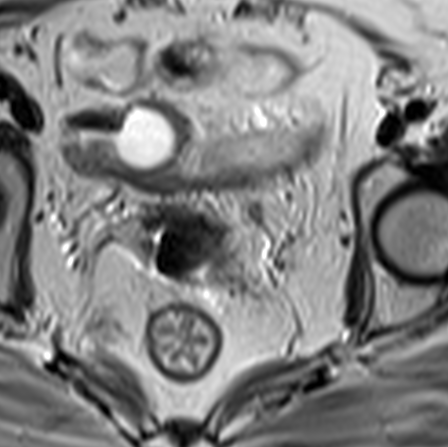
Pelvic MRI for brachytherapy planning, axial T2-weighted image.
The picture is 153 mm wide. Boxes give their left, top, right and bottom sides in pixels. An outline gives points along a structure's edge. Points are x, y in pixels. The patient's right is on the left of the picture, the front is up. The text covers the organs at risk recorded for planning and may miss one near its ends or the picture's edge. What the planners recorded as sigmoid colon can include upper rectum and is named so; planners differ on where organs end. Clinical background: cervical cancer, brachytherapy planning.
Organs at risk on this slice: the bladder and the rectum. A gap of 45 mm separates the bladder from the rectum on this image. This slice cuts the bladder in two places.
Structures:
- Bladder (part 1): outline (140, 100) (169, 107) (184, 118) (187, 136) (173, 165) (147, 176) (78, 173) (67, 165) (63, 125) (71, 114) (78, 111) (118, 114)
- Bladder (part 2): outline (180, 41) (195, 41) (213, 52) (217, 67) (206, 82) (198, 85) (176, 85) (162, 78) (158, 60) (162, 52)
- Rectum: outline (165, 308) (195, 308) (217, 333) (206, 366) (187, 381) (165, 377) (151, 359) (151, 322)